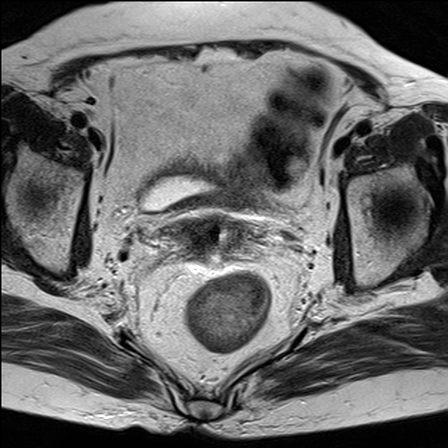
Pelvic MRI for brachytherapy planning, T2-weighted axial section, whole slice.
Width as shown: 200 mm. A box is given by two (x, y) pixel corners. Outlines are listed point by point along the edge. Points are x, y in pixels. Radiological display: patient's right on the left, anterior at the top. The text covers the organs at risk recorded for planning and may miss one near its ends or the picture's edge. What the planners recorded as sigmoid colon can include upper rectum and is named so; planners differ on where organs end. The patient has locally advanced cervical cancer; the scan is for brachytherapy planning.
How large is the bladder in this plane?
The urinary bladder measures 54 x 24 mm (width x depth).
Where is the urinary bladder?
Outline (186, 158) (221, 174) (237, 163) (244, 164) (256, 191) (255, 206) (249, 210) (237, 210) (207, 203) (186, 203) (161, 212) (140, 209) (136, 200) (137, 192).
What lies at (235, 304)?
Rectum.
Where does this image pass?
Level: about 1.5 cm cranial to the center of the femoral heads.
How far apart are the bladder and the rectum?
The urinary bladder and the rectum lie 27 mm apart at their closest.